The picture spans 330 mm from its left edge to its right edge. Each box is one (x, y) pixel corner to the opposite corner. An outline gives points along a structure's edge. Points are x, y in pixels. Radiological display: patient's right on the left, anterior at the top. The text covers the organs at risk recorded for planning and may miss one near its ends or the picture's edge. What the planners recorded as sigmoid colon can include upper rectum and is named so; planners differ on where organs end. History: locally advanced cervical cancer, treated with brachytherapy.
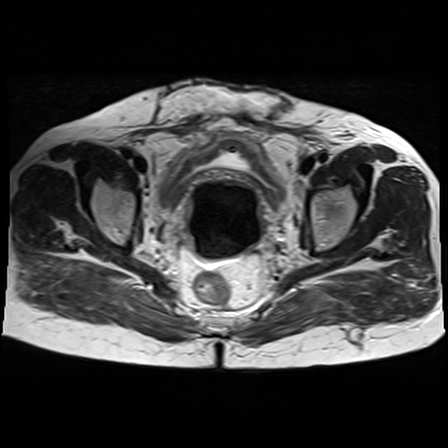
Pelvic MRI for brachytherapy planning, axial T2-weighted image, whole slice.
The slice passes about 2 cm cranial to the center of the femoral heads. The urinary bladder measures 91 x 56 mm (width x depth). The rectum measures 27 x 26 mm (width x depth).
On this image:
- Urinary bladder: outline 228,133 241,135 262,149 265,171 283,191 279,206 270,206 265,188 258,179 230,167 202,171 186,184 174,205 164,205 161,193 177,153 185,147 203,147
- Rectum: box (195, 272) to (230, 306)